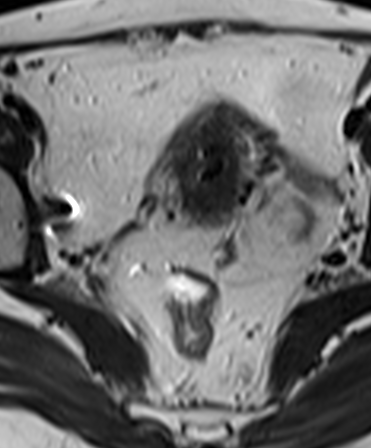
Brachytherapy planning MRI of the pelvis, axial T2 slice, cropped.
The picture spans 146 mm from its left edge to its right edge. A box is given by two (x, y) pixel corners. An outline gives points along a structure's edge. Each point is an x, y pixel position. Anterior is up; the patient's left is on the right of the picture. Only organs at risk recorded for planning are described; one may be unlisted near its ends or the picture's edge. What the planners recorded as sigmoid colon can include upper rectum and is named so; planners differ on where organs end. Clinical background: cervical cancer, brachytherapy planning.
The rectum is 24 x 38 mm in width and depth here.
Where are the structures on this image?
Rectum: box (159, 264)-(219, 359).